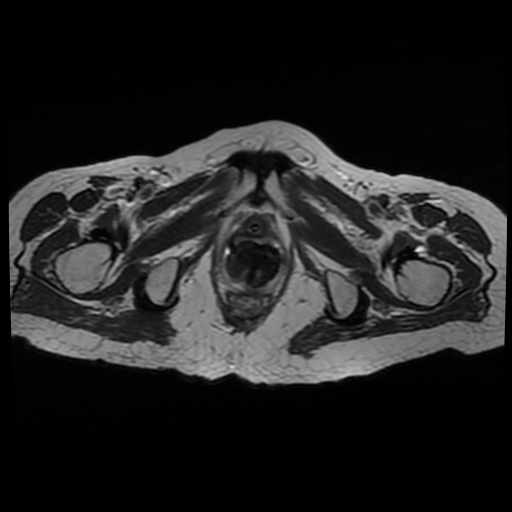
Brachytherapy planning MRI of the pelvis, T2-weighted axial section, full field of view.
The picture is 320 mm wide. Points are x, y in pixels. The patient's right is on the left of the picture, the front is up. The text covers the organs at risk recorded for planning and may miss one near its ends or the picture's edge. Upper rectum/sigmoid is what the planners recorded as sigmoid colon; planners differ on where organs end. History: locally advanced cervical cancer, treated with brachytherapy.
This image is taken about 3.5 cm below the center of the femoral heads. Organs at risk on this image: the rectum. The rectum is 31 x 17 mm in width and depth here.
The rectum is seen at (244, 306).